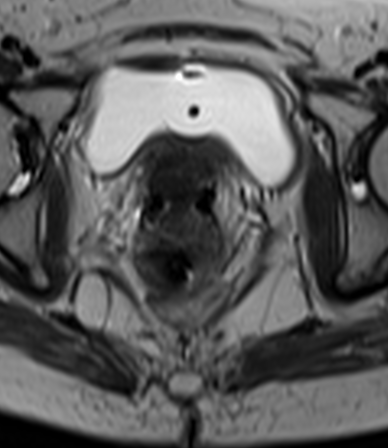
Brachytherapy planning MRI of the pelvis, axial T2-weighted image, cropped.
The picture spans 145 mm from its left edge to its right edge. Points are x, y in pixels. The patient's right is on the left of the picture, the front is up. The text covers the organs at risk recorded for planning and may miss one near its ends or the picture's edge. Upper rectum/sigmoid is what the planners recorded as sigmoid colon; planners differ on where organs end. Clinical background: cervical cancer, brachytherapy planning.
Organs at risk on this image: the bladder and the rectum.
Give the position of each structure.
The bladder is seen at (144, 92).
The rectum lies at (177, 310).